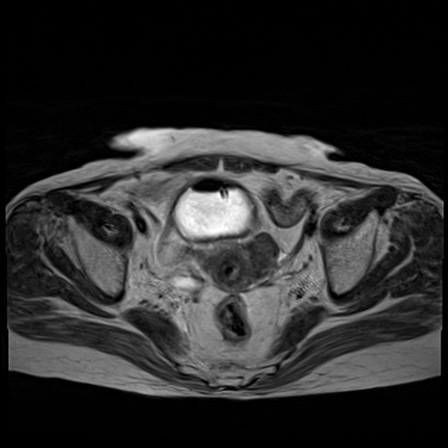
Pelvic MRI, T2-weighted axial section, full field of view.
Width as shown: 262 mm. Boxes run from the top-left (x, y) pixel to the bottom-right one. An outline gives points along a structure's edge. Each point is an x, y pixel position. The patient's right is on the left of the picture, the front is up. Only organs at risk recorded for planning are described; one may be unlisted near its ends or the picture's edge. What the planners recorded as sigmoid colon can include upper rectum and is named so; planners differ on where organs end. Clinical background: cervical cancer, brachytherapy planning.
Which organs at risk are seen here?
This slice includes the bladder and the rectum.
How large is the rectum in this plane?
The rectum measures 2.0 x 2.8 cm (width x depth).
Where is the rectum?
Box (216, 294) to (248, 341).
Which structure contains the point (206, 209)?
Bladder.
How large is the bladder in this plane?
The bladder measures 5.1 x 3.8 cm (width x depth).